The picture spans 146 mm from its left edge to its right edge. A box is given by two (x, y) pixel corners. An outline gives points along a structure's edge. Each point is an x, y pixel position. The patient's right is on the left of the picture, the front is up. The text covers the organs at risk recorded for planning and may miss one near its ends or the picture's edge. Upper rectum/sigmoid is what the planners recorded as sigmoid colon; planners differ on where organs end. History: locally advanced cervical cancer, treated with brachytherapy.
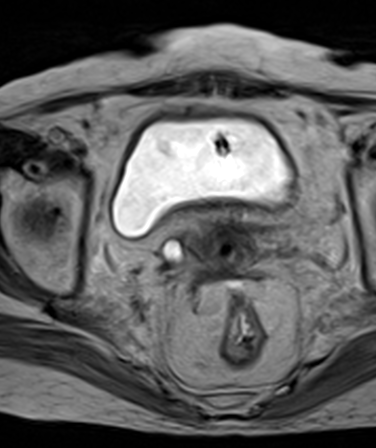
MRI of the female pelvis, axial T2-weighted image, close-up.
Organs at risk on this image: the urinary bladder, the rectum and the right femoral head. The rectum is 18 x 28 mm in width and depth here.
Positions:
- Urinary bladder: box (110, 108)-(295, 240)
- Rectum: box (220, 294)-(265, 364)
- Right femoral head: box (19, 199)-(67, 242)